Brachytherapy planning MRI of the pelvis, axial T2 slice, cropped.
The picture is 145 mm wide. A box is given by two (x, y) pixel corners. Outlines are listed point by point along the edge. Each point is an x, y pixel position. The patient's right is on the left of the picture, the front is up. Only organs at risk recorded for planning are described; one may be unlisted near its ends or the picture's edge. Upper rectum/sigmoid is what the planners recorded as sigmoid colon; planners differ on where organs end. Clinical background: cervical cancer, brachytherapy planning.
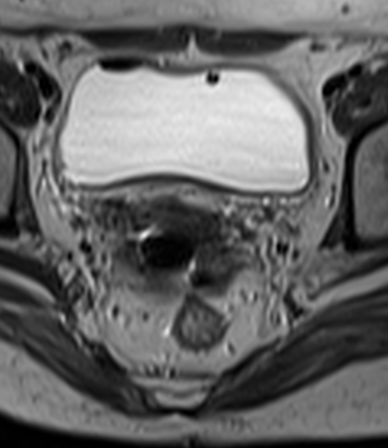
This slice includes the urinary bladder and the rectum. The urinary bladder measures 96 x 51 mm (width x depth).
Urinary bladder: outline (112, 56) (242, 60) (271, 69) (310, 112) (307, 183) (301, 190) (235, 190) (154, 174) (102, 187) (63, 183) (56, 174) (63, 105) (76, 79) (96, 60).
Rectum: outline (190, 297) (196, 297) (219, 317) (219, 336) (209, 346) (187, 346) (177, 336) (177, 320).